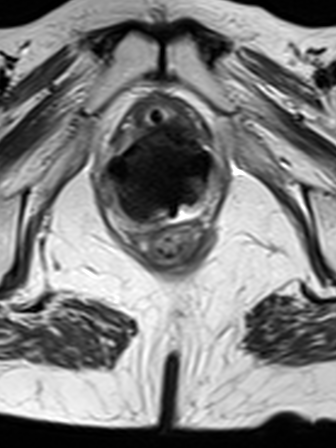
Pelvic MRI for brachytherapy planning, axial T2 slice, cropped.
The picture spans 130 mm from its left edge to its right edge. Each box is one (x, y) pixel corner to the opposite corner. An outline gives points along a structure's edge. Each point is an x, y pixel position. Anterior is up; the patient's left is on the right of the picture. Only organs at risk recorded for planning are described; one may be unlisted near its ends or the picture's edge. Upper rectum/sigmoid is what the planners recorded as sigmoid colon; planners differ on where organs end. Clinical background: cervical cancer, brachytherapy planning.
The rectum is 29 x 17 mm in width and depth here.
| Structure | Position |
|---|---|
| rectum | box (129, 218) to (203, 261) |